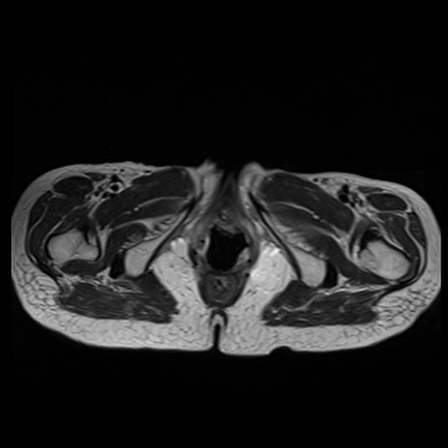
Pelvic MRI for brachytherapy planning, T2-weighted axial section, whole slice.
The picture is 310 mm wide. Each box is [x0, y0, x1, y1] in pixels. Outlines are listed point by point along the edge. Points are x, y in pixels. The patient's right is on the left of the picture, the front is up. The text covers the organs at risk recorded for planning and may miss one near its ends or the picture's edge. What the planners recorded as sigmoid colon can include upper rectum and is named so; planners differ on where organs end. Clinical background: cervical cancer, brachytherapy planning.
Level: about 4.5 cm below the center of the femoral heads. The rectum measures 28 x 24 mm (width x depth).
Structures:
- Rectum: outline 207,273 221,273 237,279 241,286 240,297 221,307 213,307 205,303 202,297 202,279